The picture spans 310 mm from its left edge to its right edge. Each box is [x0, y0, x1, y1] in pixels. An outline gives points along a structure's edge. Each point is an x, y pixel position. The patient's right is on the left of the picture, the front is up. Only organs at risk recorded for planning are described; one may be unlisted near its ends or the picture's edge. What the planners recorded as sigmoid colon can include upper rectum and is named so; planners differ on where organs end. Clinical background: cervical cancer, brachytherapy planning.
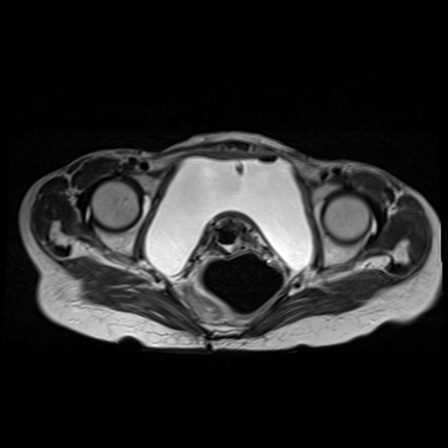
Brachytherapy planning MRI of the pelvis, axial T2-weighted image.
This image is taken about 1 cm above the center of the femoral heads. The urinary bladder is 121 x 85 mm in width and depth on this image. The rectum measures 66 x 47 mm (width x depth). The urinary bladder and the rectum lie 5 mm apart at their closest.
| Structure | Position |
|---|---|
| urinary bladder | outline 191,153 272,154 289,158 308,193 312,209 312,255 307,265 301,269 286,268 265,244 258,227 249,219 226,216 209,227 207,234 178,273 167,275 150,268 139,254 142,230 164,179 177,161 |
| rectum | outline 247,251 255,252 258,258 283,275 284,287 277,300 251,318 199,315 191,301 196,275 213,261 226,261 |
| right femoral head | outline 115,179 128,182 139,196 139,207 126,227 105,227 94,221 88,213 93,193 |
| left femoral head | outline 342,193 350,193 366,202 370,207 370,220 366,230 353,238 335,237 331,234 325,223 325,210 329,202 |